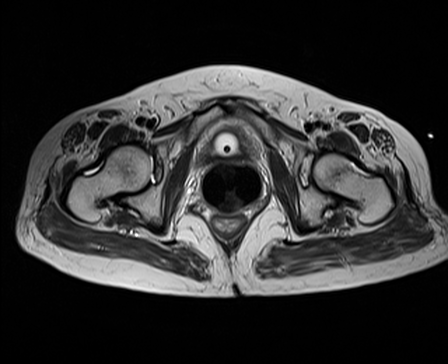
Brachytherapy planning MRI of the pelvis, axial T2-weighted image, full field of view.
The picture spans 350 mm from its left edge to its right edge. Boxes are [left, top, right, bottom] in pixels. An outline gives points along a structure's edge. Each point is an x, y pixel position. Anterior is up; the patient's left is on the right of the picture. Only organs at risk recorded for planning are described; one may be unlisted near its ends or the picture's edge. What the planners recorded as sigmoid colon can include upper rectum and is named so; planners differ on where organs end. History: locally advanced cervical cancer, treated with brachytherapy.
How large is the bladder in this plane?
The bladder is 4.4 x 3.2 cm in width and depth on this image.
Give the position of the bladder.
Box [195, 126, 250, 166].
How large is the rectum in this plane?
The rectum is 2.7 x 1.8 cm in width and depth here.
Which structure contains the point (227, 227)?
Rectum.
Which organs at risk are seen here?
Organs at risk on this slice: the bladder and the rectum.